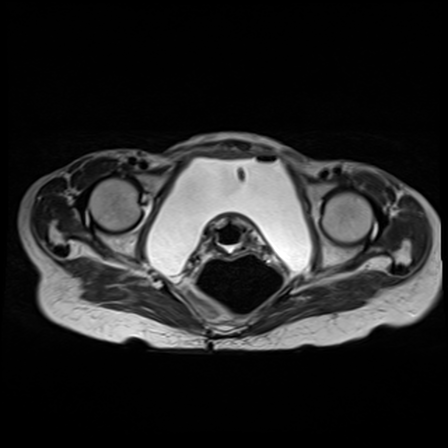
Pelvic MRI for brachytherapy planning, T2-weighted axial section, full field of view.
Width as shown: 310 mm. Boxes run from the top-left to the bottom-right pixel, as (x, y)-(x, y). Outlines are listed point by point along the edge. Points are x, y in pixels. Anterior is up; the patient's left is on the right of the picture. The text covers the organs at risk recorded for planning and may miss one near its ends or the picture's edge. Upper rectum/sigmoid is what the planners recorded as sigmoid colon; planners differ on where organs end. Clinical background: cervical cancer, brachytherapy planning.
The slice passes about 1 cm above the center of the femoral heads. This slice includes the bladder, the rectum and both femoral heads. The rectum measures 62 x 46 mm (width x depth). A gap of 6 mm separates the bladder from the rectum on this image.
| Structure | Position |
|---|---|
| bladder | box (140, 153)-(313, 278) |
| rectum | box (195, 255)-(283, 320) |
| right femoral head | box (87, 178)-(140, 230) |
| left femoral head | box (322, 190)-(370, 241) |